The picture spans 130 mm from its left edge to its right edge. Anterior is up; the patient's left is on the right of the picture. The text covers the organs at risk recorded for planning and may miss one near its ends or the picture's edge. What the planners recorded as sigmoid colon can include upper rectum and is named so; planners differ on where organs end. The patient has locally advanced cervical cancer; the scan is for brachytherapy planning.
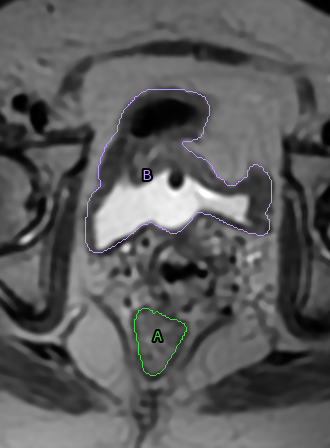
Pelvic MRI for brachytherapy planning, axial T2-weighted image, with some structures outlined and lettered.
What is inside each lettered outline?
A: rectum
B: bladder